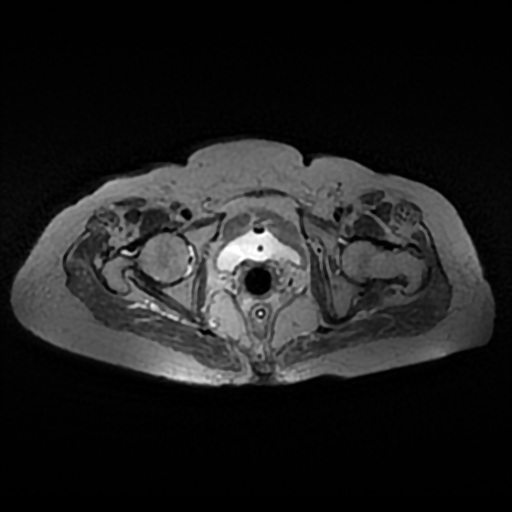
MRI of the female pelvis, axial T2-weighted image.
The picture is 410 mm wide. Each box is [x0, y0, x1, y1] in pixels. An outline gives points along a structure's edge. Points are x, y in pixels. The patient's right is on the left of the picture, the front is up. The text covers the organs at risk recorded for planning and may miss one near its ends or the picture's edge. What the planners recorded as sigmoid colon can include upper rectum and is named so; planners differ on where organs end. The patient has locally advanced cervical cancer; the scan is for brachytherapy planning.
The slice passes about 1 cm below the center of the femoral heads. Organs at risk on this image: the bladder and the rectum. The bladder measures 7.6 x 5.3 cm (width x depth). The rectum is 1.8 x 2.7 cm in width and depth here. The bladder and the rectum lie 30 mm apart at their closest.
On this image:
- Bladder: outline 255,209 276,212 296,225 307,253 306,266 297,266 289,259 268,259 247,260 233,274 214,268 213,258 223,245 220,238 228,219
- Rectum: outline 258,304 267,304 270,307 270,313 265,324 265,331 261,337 254,335 248,321 248,314 250,310